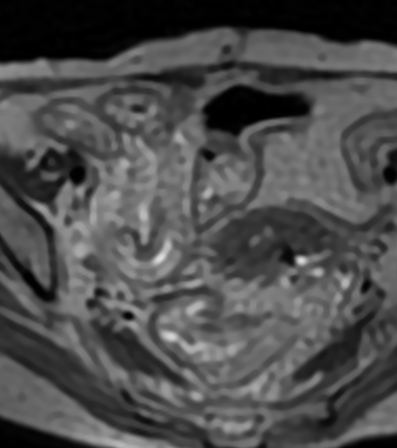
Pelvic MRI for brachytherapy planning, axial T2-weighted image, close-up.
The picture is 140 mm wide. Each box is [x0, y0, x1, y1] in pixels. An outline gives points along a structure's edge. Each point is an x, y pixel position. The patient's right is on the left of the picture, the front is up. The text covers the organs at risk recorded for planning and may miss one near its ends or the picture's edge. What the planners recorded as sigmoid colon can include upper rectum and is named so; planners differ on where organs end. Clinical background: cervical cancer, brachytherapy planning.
The upper rectum/sigmoid lies across the midline.
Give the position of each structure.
The upper rectum/sigmoid occupies outline 181,288 213,292 219,297 225,318 259,313 290,318 297,324 297,337 265,370 227,387 215,387 185,356 158,345 150,334 150,318 160,301.